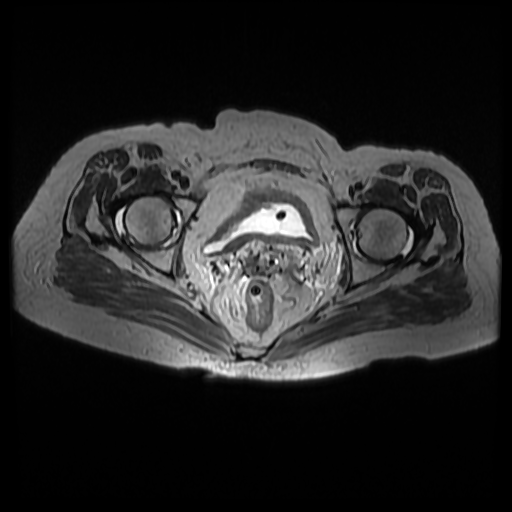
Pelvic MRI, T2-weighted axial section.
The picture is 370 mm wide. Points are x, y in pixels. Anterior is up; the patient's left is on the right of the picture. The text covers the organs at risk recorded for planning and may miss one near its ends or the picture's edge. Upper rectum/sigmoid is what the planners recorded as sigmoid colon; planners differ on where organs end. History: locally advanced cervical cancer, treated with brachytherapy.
The slice passes near the widest part of the femoral heads. Organs at risk on this slice: the urinary bladder, the rectum and both femoral heads. The urinary bladder measures 8.6 x 5.2 cm (width x depth). The rectum measures 2.1 x 4.0 cm (width x depth). The urinary bladder and the rectum lie 26 mm apart at their closest.
Urinary bladder: (263, 212).
The rectum is seen at (259, 298).
The right femoral head is seen at (148, 221).
The left femoral head is seen at (382, 233).